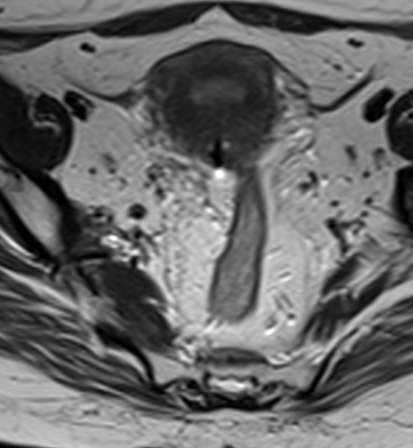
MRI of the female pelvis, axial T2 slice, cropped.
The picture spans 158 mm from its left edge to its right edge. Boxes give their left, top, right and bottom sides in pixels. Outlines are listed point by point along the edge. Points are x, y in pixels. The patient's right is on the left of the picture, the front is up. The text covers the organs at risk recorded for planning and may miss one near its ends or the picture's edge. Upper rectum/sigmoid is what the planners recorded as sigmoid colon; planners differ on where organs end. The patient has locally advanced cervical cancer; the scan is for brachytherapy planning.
Organs at risk on this slice: the upper rectum/sigmoid.
The upper rectum/sigmoid is seen at outline (248, 168) (257, 173) (262, 204) (259, 284) (257, 301) (245, 318) (234, 326) (223, 326) (215, 315) (209, 293) (218, 270) (215, 262) (223, 248) (223, 232) (237, 209) (237, 184).